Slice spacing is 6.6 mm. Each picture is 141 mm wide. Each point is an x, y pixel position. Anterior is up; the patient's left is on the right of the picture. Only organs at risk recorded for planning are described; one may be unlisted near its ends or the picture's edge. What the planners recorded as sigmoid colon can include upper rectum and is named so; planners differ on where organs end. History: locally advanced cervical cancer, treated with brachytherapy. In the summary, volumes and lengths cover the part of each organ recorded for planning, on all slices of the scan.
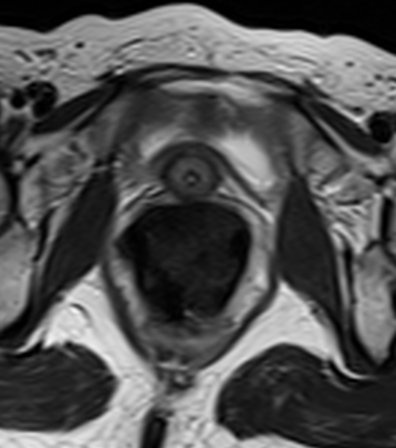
Pelvic MRI: 12 axial T2-weighted images, ordered from inferior to superior.
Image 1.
Points: urinary bladder (236, 141), rectum (174, 341).
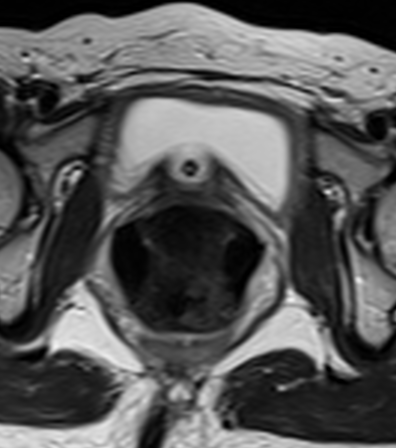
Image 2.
Points: urinary bladder (189, 129), rectum (180, 353). The rectum is 32 x 11 mm in width and depth here. A gap of 46 mm separates the urinary bladder from the rectum on this image.
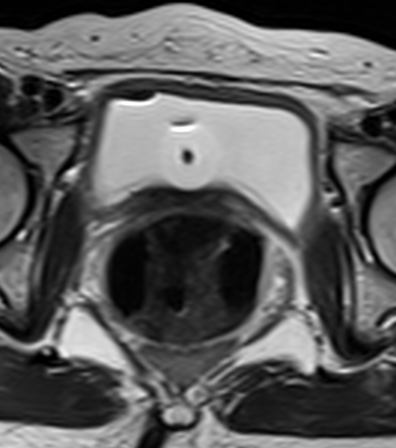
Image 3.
Points: urinary bladder (147, 132), rectum (180, 365). The rectum is 34 x 16 mm in width and depth here. The urinary bladder and the rectum lie 42 mm apart at their closest.
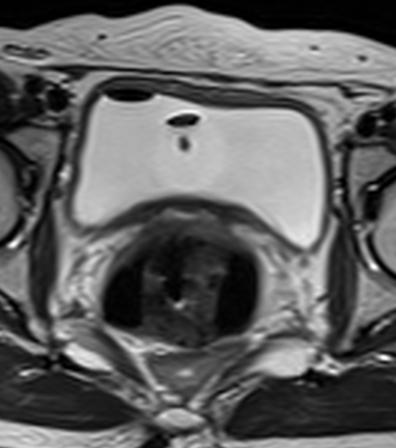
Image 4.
Points: urinary bladder (141, 141), rectum (186, 374). The rectum is 36 x 21 mm in width and depth here.
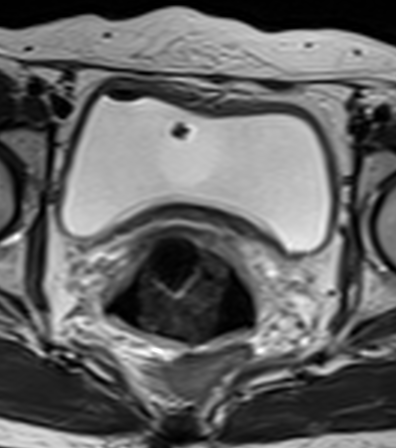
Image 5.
Points: urinary bladder (138, 144), rectum (192, 377). The urinary bladder is 99 x 65 mm in width and depth on this image. The rectum measures 32 x 21 mm (width x depth).
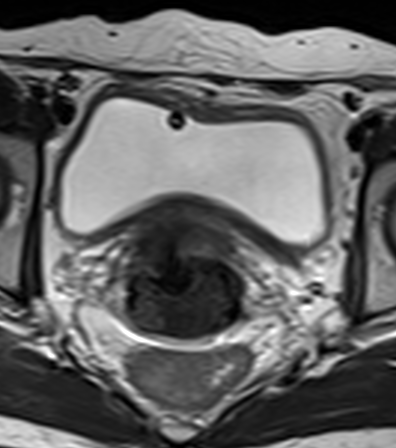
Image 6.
Points: urinary bladder (132, 147), rectum (195, 379). The urinary bladder measures 100 x 57 mm (width x depth). The rectum measures 46 x 24 mm (width x depth). A gap of 38 mm separates the urinary bladder from the rectum on this image.
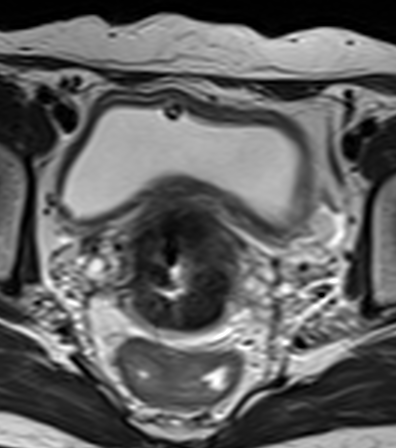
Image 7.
Points: urinary bladder (132, 144), rectum (159, 374). The urinary bladder is 91 x 51 mm in width and depth on this image.
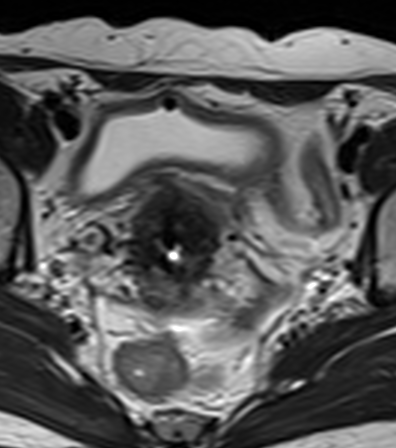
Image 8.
Points: urinary bladder (126, 138), rectum (153, 368). The urinary bladder is 75 x 41 mm in width and depth on this image. The rectum is 26 x 22 mm in width and depth here.
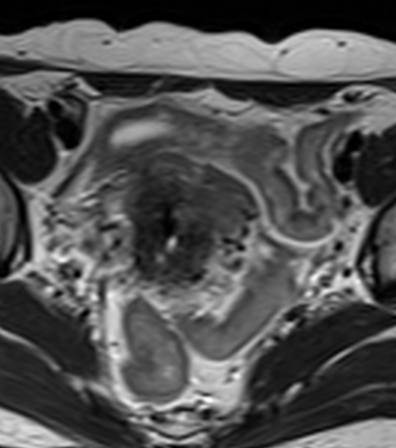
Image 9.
Points: urinary bladder (129, 132), upper rectum/sigmoid colon (part 1) (159, 368), upper rectum/sigmoid colon (part 2) (269, 284). The upper rectum/sigmoid colon appears as two separate parts on this slice.
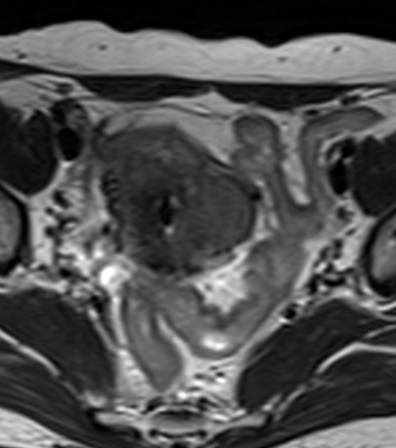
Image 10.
Points: upper rectum/sigmoid colon (278, 260). The upper rectum/sigmoid colon is seen across the midline.
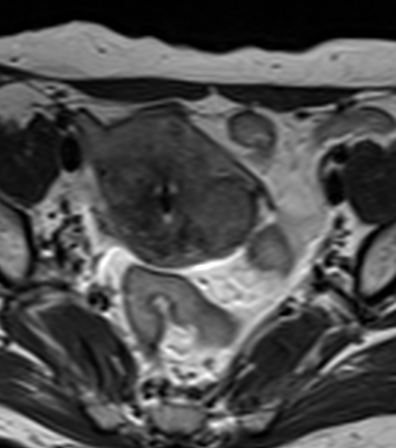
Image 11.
Points: upper rectum/sigmoid colon (213, 323). The upper rectum/sigmoid colon lies across the midline.
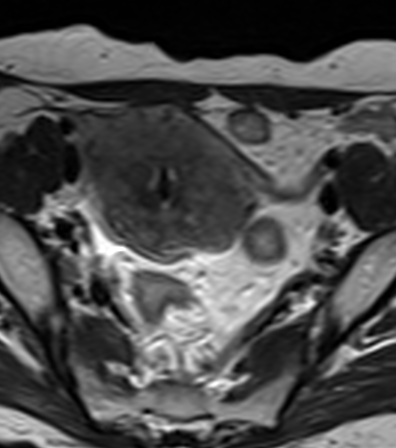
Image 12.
Points: upper rectum/sigmoid colon (150, 287). The upper rectum/sigmoid colon is seen to the patient's right of the midline.
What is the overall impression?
- Urinary bladder, as recorded: about 162 mL, 5.9 cm tall.
- The recorded part of the rectum is 5.3 cm tall, about 24 mL.
- The recorded part of the upper rectum/sigmoid colon is 2.6 cm tall, about 24 mL.
- The rectum is deepest on image 7 (26 mm front to back).